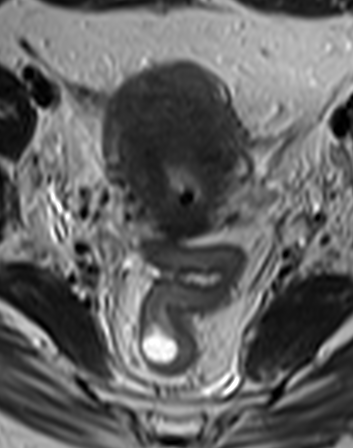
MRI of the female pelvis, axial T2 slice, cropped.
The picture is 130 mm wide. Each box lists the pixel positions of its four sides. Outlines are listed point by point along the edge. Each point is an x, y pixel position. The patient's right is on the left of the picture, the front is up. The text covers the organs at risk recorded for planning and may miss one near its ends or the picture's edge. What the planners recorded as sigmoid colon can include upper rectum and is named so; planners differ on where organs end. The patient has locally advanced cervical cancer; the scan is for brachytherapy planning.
Organs at risk on this slice: the upper rectum/sigmoid. The upper rectum/sigmoid lies across the midline.
Upper rectum/sigmoid: outline (151, 239) (243, 246) (249, 253) (249, 273) (198, 321) (195, 355) (178, 375) (158, 375) (144, 358) (141, 304) (158, 277) (144, 249).